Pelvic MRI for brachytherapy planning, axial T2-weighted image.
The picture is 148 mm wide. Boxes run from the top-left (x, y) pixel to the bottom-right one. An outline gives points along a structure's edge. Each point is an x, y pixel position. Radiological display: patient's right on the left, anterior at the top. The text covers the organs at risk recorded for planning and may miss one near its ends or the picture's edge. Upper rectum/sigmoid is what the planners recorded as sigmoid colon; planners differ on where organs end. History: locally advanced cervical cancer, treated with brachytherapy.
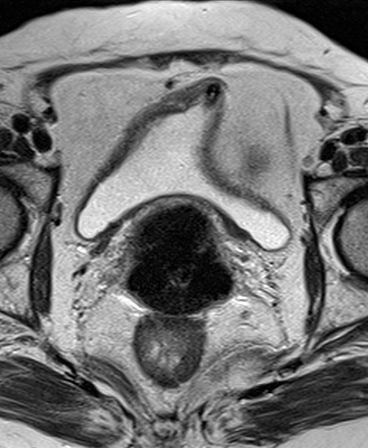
The bladder and the rectum lie 37 mm apart at their closest.
[{"name": "bladder", "at": "outline 196,78 218,78 224,87 210,160 232,184 261,196 286,216 286,241 266,249 218,204 182,193 157,195 104,233 92,240 81,237 73,227 75,213 128,122"}, {"name": "rectum", "at": "outline 150,314 202,319 210,331 204,363 174,386 160,384 148,377 136,355 134,331"}]